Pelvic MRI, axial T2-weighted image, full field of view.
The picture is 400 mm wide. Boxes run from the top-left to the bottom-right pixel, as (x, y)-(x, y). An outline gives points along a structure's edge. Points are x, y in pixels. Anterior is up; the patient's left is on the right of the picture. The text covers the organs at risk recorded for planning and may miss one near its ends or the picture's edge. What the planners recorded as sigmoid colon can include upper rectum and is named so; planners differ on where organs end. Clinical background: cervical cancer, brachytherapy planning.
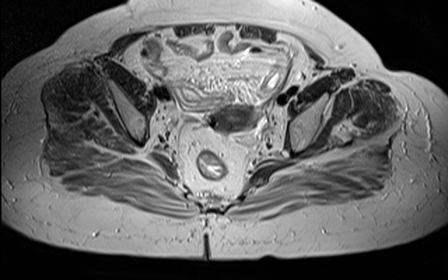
Level: about 3 cm above the center of the femoral heads. The rectum measures 26 x 26 mm (width x depth).
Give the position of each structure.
The rectum occupies outline (203, 151) (209, 151) (220, 160) (226, 168) (223, 177) (217, 179) (212, 179) (202, 175) (198, 164) (198, 157).